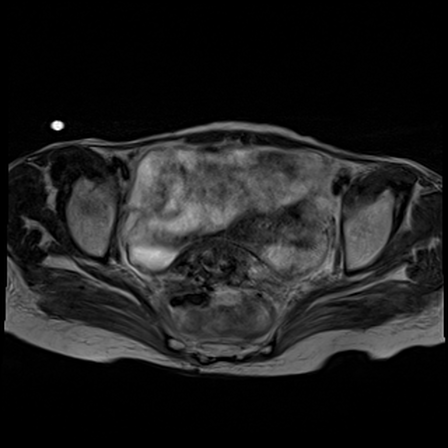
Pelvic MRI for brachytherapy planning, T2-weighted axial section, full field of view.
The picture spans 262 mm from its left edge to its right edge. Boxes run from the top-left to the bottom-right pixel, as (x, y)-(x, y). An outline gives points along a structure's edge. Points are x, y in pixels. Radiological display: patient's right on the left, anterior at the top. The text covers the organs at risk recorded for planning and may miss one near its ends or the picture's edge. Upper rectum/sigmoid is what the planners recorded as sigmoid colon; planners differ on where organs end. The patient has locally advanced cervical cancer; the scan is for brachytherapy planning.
The slice passes about 3 cm above the center of the femoral heads. Organs at risk on this image: the urinary bladder and the upper rectum/sigmoid. The upper rectum/sigmoid is seen across the midline.
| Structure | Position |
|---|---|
| urinary bladder | outline (209, 235) (238, 235) (259, 247) (277, 244) (305, 251) (312, 249) (325, 235) (331, 241) (315, 269) (304, 268) (294, 276) (282, 276) (258, 254) (227, 238) (193, 242) (164, 272) (142, 270) (128, 258) (130, 245) (153, 238) (172, 242) |
| upper rectum/sigmoid | box (167, 293)-(273, 336) |